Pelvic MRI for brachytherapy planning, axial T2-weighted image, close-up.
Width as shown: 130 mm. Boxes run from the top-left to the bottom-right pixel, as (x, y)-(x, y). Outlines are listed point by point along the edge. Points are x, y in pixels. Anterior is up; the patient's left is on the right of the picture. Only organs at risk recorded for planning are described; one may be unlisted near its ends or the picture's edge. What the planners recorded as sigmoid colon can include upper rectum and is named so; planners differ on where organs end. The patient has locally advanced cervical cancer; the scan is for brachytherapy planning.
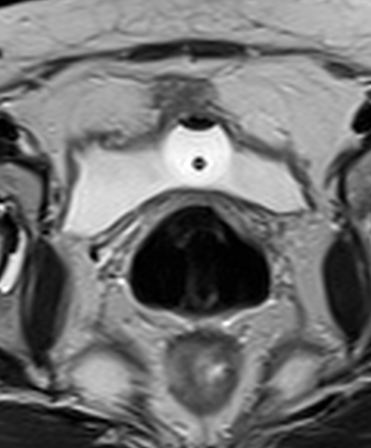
The rectum is 2.8 x 3.1 cm in width and depth here.
Urinary bladder: box (59, 75)-(311, 236).
The rectum is seen at box (162, 328)-(243, 415).